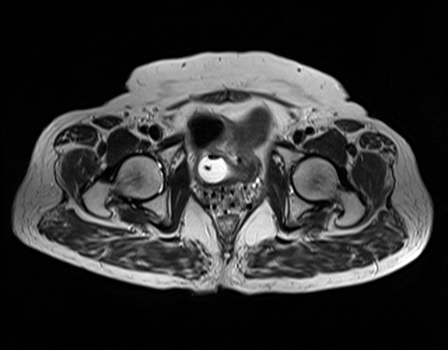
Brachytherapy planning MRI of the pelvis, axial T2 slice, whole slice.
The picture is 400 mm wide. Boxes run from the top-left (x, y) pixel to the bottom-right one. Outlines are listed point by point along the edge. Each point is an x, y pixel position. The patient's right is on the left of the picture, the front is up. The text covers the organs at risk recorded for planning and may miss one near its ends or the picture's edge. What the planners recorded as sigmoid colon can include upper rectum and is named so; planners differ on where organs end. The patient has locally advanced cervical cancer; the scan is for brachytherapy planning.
This image is taken about 0.5 cm caudal to the center of the femoral heads. The bladder is 68 x 65 mm in width and depth on this image. The bladder and the rectum lie 28 mm apart at their closest.
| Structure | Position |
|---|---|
| bladder | outline 196,112 223,116 238,128 245,146 259,161 258,171 248,181 237,184 200,184 193,177 195,157 186,142 185,125 |
| rectum | outline 231,214 235,214 238,220 235,226 227,234 224,234 220,230 217,220 220,217 |